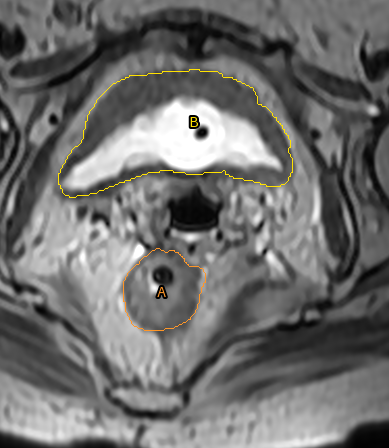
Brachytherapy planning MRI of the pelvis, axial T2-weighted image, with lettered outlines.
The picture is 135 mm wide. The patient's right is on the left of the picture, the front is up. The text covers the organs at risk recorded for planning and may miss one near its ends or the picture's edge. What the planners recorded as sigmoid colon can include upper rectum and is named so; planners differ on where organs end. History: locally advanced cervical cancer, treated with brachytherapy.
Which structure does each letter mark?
A: rectum
B: urinary bladder
A gap of 26 mm separates the urinary bladder from the rectum on this image.